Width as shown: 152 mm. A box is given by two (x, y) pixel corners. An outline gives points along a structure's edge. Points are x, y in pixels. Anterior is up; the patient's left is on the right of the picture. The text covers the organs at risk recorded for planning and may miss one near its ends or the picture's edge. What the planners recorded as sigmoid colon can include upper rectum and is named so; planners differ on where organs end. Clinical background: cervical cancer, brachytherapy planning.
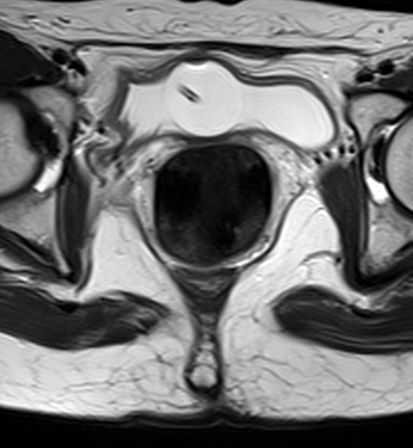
MRI of the female pelvis, T2-weighted axial section, magnified view.
Organs at risk on this slice: the urinary bladder and the rectum. The rectum is 25 x 16 mm in width and depth here. A gap of 46 mm separates the urinary bladder from the rectum on this image.
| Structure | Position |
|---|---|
| urinary bladder | outline (191, 52) (215, 52) (256, 78) (312, 83) (329, 100) (340, 135) (318, 148) (292, 145) (260, 128) (219, 137) (160, 135) (106, 160) (102, 154) (128, 135) (106, 124) (119, 72) (158, 68) |
| rectum | outline (178, 269) (182, 269) (186, 273) (199, 273) (202, 275) (212, 275) (227, 269) (234, 269) (238, 273) (238, 279) (210, 310) (199, 310) (173, 279) (173, 273) |